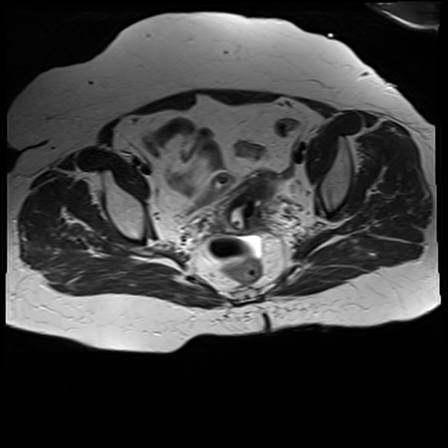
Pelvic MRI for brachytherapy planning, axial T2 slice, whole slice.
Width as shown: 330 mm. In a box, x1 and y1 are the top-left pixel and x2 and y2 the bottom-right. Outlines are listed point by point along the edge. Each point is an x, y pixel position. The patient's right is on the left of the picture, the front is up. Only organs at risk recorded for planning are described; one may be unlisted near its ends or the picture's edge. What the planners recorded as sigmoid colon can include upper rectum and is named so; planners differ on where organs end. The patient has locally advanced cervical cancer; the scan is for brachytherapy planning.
Level: about 3.5 cm above the center of the femoral heads. The urinary bladder measures 3.4 x 2.8 cm (width x depth).
On this image:
- Urinary bladder: outline 220,174 230,174 233,175 234,178 233,184 224,192 214,198 205,207 199,210 191,209 189,206 191,202 196,200 207,189 213,179